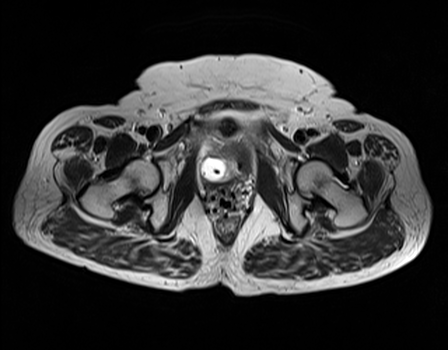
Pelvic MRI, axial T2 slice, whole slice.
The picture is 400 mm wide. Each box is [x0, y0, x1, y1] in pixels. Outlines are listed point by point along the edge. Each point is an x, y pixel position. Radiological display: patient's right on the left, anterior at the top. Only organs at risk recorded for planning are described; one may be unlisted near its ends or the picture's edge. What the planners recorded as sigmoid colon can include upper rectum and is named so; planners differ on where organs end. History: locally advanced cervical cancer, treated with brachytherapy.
The slice passes about 1.5 cm caudal to the center of the femoral heads. The rectum is 22 x 19 mm in width and depth here.
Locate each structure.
The urinary bladder lies at outline 227,119 233,119 238,125 241,136 252,154 251,167 235,182 228,185 207,184 198,174 199,151 206,137.
The rectum lies at outline 234,216 238,216 241,221 234,233 230,235 224,235 219,230 217,221 220,219 226,220.